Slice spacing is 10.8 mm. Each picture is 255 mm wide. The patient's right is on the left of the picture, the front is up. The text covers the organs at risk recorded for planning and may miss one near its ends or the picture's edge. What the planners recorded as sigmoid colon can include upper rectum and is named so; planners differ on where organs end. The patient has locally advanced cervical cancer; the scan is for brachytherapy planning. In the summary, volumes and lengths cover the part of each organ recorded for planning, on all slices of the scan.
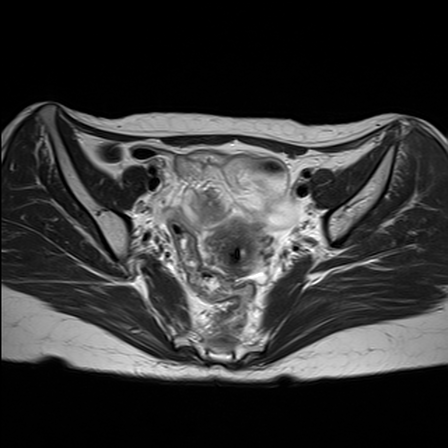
Pelvic MRI: 8 axial T2-weighted images, ordered from superior to inferior.
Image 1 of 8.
This image is taken about 5 cm above the center of the femoral heads. Organs at risk on this slice: the upper rectum/sigmoid colon. The upper rectum/sigmoid colon lies across the midline.
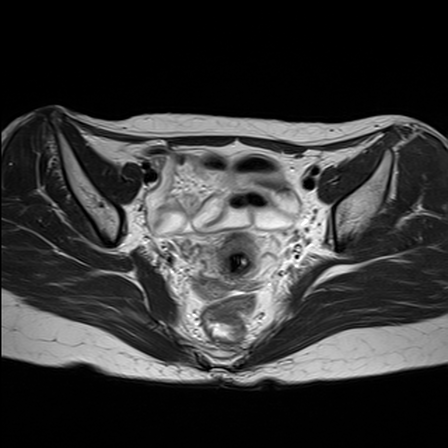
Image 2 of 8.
Level: about 4 cm above the center of the femoral heads. Organs at risk on this slice: the upper rectum/sigmoid colon. The upper rectum/sigmoid colon appears as two separate parts on this slice.
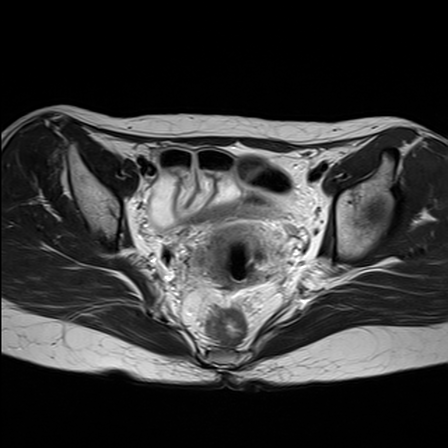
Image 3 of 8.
This image is taken about 2.5 cm cranial to the center of the femoral heads. Organs at risk on this slice: the rectum. The rectum measures 2.7 x 2.3 cm (width x depth).
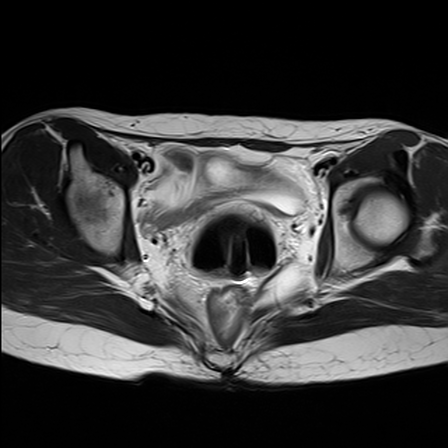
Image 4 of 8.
Level: about 1.5 cm cranial to the center of the femoral heads. Organs at risk on this image: the urinary bladder, the rectum and the left femoral head. The urinary bladder measures 5.8 x 2.3 cm (width x depth). The rectum measures 2.5 x 3.6 cm (width x depth). A gap of 55 mm separates the urinary bladder from the rectum on this image.
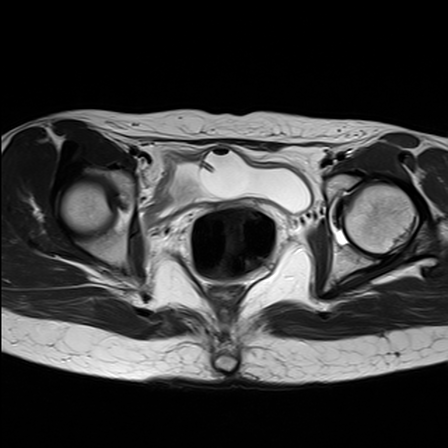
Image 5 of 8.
The slice passes about 0.5 cm cranial to the center of the femoral heads. This slice includes the urinary bladder, the rectum and both femoral heads. The urinary bladder is 9.6 x 4.8 cm in width and depth on this image.
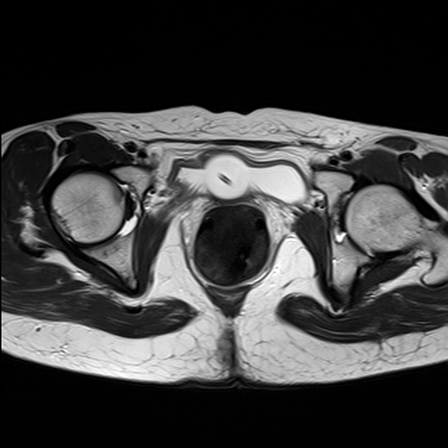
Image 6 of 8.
Level: about 0.5 cm below the center of the femoral heads. This slice includes the urinary bladder, the rectum and the right femoral head. The rectum measures 2.6 x 1.6 cm (width x depth).
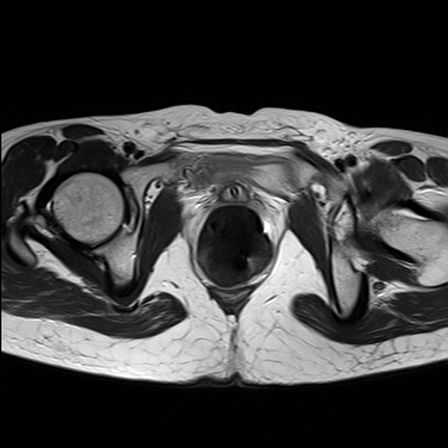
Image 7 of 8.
Level: about 1.5 cm caudal to the center of the femoral heads. This slice includes the urinary bladder and the rectum. The urinary bladder measures 5.3 x 2.5 cm (width x depth).
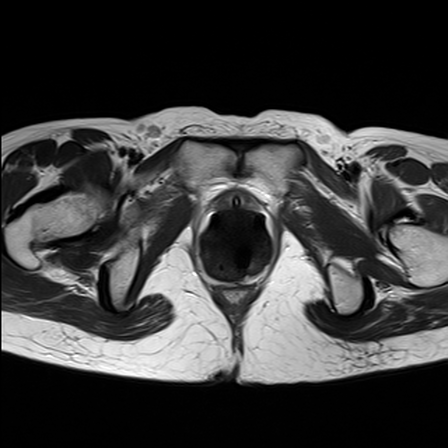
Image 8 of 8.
Level: about 2.5 cm caudal to the center of the femoral heads. This slice includes the rectum.
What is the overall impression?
- Urinary bladder, as recorded: about 59 mL, 3.8 cm tall.
- The recorded part of the rectum is 7.0 cm tall, about 22 mL.
- Upper rectum/sigmoid colon, recorded part: about 25 mL over 2.2 cm in height.
- The rectum is deepest on image 4 (36 mm front to back).
- The femoral heads are widest near image 5.